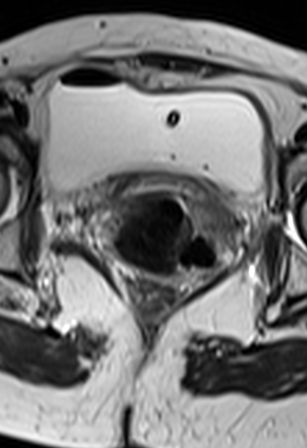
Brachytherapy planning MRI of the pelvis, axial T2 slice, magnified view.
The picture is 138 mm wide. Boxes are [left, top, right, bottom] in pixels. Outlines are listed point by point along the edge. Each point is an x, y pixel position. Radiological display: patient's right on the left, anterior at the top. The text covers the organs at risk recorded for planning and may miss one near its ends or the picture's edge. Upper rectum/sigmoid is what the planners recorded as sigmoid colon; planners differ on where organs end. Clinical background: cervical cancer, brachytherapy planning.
The rectum is 24 x 16 mm in width and depth here.
Bladder: box [47, 67, 268, 191].
Rectum: box [122, 278, 174, 313].